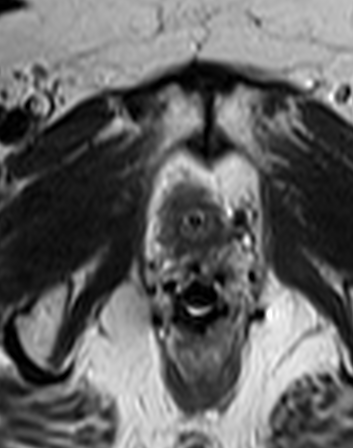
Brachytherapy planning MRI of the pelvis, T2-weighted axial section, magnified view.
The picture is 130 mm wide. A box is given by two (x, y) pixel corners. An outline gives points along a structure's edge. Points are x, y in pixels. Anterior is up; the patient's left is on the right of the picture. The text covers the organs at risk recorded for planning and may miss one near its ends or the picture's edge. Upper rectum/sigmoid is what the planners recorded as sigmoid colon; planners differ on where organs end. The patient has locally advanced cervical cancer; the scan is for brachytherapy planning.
This slice includes the rectum. The rectum is 2.1 x 1.8 cm in width and depth here.
The rectum is seen at outline (226, 331) (229, 331) (236, 338) (236, 345) (226, 365) (215, 375) (202, 375) (188, 368) (181, 362) (181, 348) (188, 341) (192, 341) (198, 348) (219, 338).